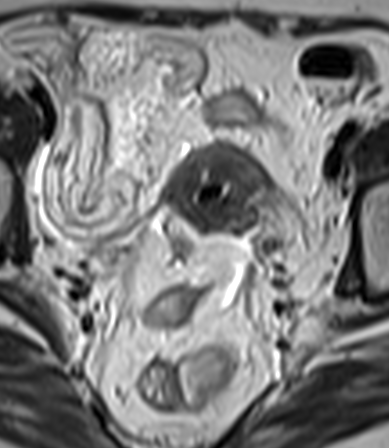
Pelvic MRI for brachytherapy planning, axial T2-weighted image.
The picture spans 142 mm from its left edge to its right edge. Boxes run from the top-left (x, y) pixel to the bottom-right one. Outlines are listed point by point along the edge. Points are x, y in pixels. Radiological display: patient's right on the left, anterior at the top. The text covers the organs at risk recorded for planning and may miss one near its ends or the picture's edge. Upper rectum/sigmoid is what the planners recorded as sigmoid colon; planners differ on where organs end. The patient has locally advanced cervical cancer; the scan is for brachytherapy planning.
This slice cuts the upper rectum/sigmoid in two places.
Positions:
- Upper rectum/sigmoid (part 1): box (136, 348) to (232, 412)
- Upper rectum/sigmoid (part 2): box (147, 284) to (204, 326)